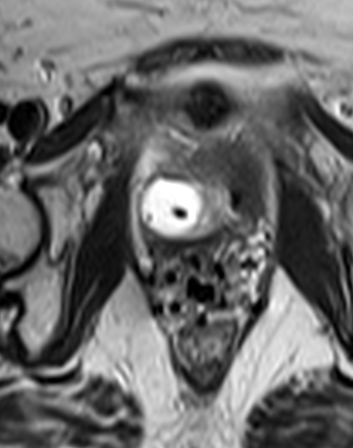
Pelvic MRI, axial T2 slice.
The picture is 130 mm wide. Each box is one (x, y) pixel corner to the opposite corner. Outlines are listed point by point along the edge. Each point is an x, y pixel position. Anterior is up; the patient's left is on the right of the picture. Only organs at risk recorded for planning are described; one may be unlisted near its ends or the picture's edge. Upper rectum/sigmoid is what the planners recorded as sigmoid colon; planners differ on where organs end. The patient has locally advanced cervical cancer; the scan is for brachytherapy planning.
The bladder is 50 x 60 mm in width and depth on this image.
The bladder is seen at outline 205,86 219,86 232,100 239,127 266,171 263,202 226,239 209,246 158,243 134,219 137,164 154,130.
The rectum occupies outline 222,321 232,321 239,334 222,362 212,368 198,368 185,355 181,334 188,328 202,331.